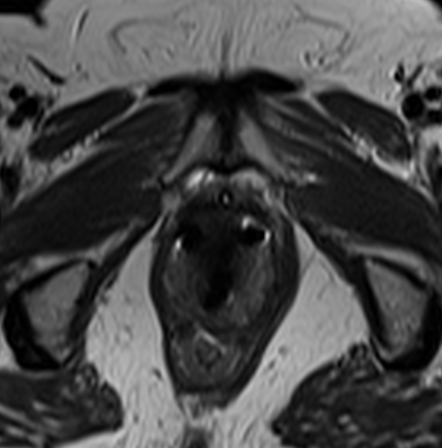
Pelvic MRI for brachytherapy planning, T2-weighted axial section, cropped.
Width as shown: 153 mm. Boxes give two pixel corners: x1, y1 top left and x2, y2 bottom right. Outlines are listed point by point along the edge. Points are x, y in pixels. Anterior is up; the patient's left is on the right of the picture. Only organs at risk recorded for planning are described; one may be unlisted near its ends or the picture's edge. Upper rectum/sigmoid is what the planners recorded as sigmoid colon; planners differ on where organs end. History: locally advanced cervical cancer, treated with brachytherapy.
Organs at risk on this slice: the rectum. The rectum is 28 x 22 mm in width and depth here.
Structures:
- Rectum: outline 184,326 200,326 213,339 244,336 251,342 251,352 225,380 213,386 187,386 175,374 172,361 172,339